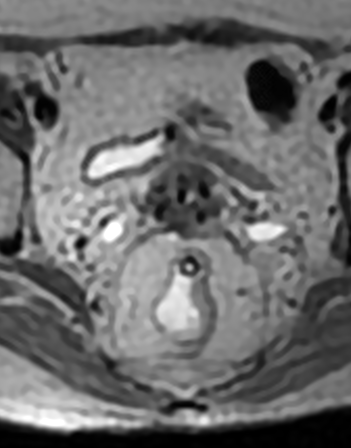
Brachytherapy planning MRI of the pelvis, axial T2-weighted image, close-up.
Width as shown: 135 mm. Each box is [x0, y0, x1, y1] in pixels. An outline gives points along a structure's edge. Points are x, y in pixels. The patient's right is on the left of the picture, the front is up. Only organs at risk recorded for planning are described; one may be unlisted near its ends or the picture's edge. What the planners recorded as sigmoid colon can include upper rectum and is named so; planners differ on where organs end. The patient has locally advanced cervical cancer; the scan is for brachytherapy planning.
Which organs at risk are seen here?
Organs at risk on this image: the urinary bladder and the rectum.
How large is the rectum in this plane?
The rectum measures 25 x 38 mm (width x depth).
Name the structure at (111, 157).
Urinary bladder.
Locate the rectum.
Outline 186,247 207,255 207,285 216,303 216,320 209,335 195,343 168,339 153,322 153,303 166,287 166,270 174,255.
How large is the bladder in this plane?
The urinary bladder measures 74 x 26 mm (width x depth).